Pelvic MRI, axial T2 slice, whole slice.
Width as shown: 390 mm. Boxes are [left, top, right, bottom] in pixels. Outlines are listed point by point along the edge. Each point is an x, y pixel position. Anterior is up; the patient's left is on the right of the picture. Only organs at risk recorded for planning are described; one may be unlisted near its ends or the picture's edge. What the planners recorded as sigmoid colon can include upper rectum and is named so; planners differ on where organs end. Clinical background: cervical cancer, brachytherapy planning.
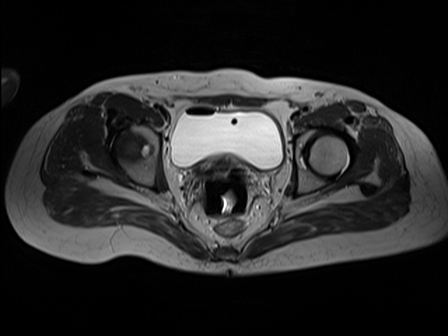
Level: about 1.5 cm above the center of the femoral heads. Organs at risk on this image: the urinary bladder, the rectum and both femoral heads. The urinary bladder measures 99 x 55 mm (width x depth). The rectum measures 24 x 16 mm (width x depth). The urinary bladder and the rectum lie 47 mm apart at their closest.
The urinary bladder occupies outline 191,107 210,107 220,111 256,108 275,116 283,132 282,161 272,168 256,168 231,153 212,153 206,158 199,158 189,165 175,165 171,158 174,125 179,115.
The rectum is seen at outline 231,219 240,220 242,223 242,228 235,235 221,235 219,234 216,231 216,226 219,223 224,223.
The right femoral head is seen at outline 129,135 139,135 149,143 149,151 143,158 123,158 119,154 119,146.
The left femoral head is seen at outline 324,132 336,135 349,150 347,163 336,174 317,171 307,160 308,144 318,133.